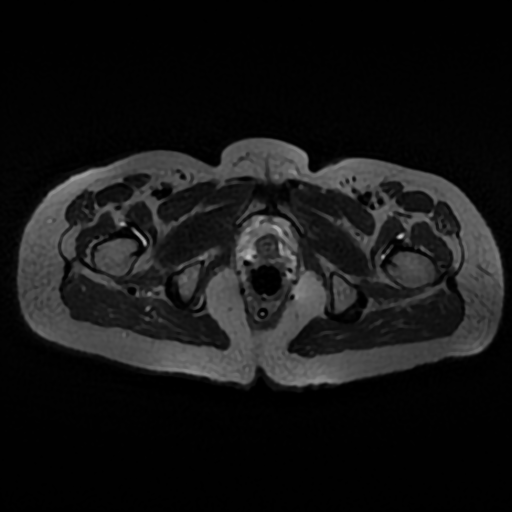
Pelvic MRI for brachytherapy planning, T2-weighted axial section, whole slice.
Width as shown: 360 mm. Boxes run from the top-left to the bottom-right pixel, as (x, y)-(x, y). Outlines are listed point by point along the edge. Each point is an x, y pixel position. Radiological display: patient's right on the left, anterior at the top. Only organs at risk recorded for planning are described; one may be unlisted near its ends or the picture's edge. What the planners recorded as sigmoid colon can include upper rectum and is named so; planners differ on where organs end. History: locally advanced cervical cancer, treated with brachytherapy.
Level: about 3.5 cm caudal to the center of the femoral heads. Organs at risk on this slice: the rectum. The rectum is 24 x 18 mm in width and depth here.
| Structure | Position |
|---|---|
| rectum | outline (249, 297) (258, 300) (264, 304) (276, 301) (278, 302) (279, 307) (267, 318) (262, 321) (259, 321) (254, 317) (250, 311) (249, 305) (246, 301) |